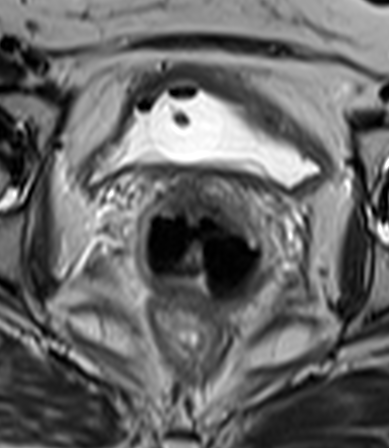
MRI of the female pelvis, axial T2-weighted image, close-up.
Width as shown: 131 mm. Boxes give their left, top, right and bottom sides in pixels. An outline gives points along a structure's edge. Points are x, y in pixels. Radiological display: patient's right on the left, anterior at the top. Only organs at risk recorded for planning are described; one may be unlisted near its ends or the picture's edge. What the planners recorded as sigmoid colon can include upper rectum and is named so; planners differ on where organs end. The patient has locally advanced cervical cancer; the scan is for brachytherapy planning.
Organs at risk on this slice: the urinary bladder and the rectum.
Positions:
- Urinary bladder: box left=79, top=62, right=332, bottom=188
- Rectum: box left=151, top=306, right=229, bottom=374